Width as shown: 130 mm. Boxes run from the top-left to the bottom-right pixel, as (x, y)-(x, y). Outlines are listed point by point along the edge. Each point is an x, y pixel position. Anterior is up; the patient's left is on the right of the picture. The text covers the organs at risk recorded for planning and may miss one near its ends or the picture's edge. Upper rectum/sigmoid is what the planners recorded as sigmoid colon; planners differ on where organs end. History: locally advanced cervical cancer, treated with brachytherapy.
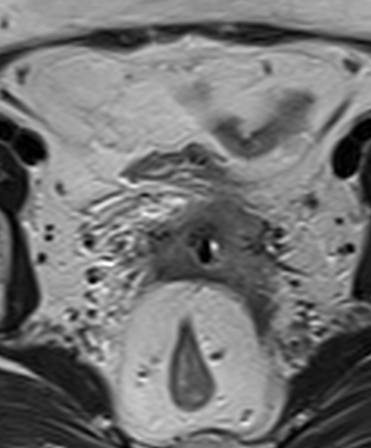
Pelvic MRI, axial T2 slice, magnified view.
Organs at risk on this slice: the bladder and the upper rectum/sigmoid colon.
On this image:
- Bladder: box (122, 144)-(224, 183)
- Upper rectum/sigmoid colon: box (172, 322)-(211, 408)